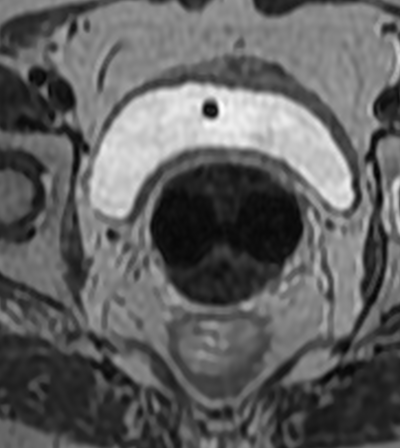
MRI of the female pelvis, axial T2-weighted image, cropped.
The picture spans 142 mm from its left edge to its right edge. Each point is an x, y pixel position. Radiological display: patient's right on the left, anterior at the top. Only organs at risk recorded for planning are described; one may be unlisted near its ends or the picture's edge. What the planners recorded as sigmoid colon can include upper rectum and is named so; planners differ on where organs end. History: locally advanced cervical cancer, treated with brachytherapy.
This slice includes the bladder and the rectum. The rectum measures 3.8 x 3.0 cm (width x depth).
The bladder is seen at (216, 104).
The rectum lies at (218, 352).